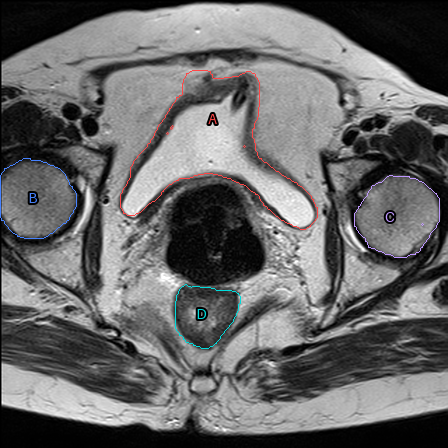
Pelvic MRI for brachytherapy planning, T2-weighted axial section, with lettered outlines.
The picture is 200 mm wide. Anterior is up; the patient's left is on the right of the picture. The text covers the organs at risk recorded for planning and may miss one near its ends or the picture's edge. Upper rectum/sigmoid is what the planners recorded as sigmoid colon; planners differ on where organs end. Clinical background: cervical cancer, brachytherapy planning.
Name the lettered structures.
A: urinary bladder
B: right femoral head
C: left femoral head
D: rectum
This image is taken near the widest part of the femoral heads. The urinary bladder is 8.8 x 7.1 cm in width and depth on this image.